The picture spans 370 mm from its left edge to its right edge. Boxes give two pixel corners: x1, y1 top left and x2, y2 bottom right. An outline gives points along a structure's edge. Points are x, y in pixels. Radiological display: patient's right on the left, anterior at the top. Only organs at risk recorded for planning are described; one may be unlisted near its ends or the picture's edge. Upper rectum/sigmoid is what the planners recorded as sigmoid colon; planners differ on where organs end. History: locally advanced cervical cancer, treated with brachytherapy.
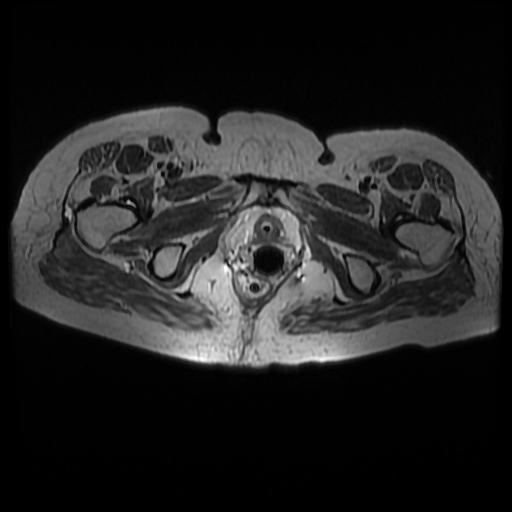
Pelvic MRI, T2-weighted axial section, full field of view.
The slice passes about 2.5 cm below the center of the femoral heads. The rectum measures 2.4 x 2.4 cm (width x depth).
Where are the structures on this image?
Rectum: outline 243,267 254,276 269,283 270,287 265,295 257,299 250,299 241,293 238,287 238,272.